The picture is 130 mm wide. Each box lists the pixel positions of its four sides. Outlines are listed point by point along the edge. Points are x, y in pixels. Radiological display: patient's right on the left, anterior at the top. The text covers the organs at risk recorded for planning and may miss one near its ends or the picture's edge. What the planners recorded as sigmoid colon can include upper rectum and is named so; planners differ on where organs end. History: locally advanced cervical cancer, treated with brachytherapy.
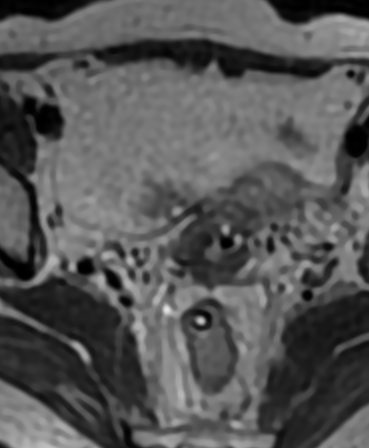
Pelvic MRI, T2-weighted axial section.
Organs at risk on this image: the bladder and the rectum.
Structures:
- Bladder: outline (154, 182) (168, 184) (170, 192) (174, 194) (176, 200) (174, 204) (166, 208) (160, 208) (154, 212) (144, 212) (140, 210) (138, 202) (146, 188)
- Rectum: outline (206, 298) (222, 306) (236, 344) (236, 364) (214, 390) (204, 390) (194, 382) (182, 342) (184, 312)